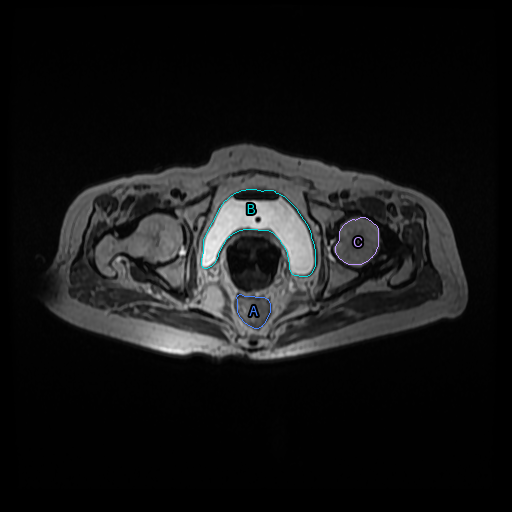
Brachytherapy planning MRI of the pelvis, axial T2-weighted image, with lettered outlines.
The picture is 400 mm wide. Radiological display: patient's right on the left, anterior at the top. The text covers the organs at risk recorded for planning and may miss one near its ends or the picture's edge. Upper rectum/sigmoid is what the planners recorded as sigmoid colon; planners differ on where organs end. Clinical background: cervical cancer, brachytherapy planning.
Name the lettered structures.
A: rectum
B: bladder
C: left femoral head
The slice passes near the center of the femoral heads.